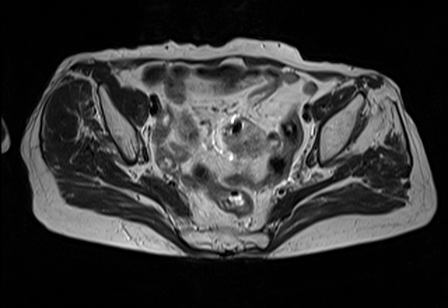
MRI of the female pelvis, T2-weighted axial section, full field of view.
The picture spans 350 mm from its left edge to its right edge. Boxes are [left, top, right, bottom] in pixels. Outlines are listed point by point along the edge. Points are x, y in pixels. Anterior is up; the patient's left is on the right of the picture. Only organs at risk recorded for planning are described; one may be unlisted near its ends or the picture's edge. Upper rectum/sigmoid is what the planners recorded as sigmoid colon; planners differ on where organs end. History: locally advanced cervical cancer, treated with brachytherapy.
The slice passes about 4 cm above the center of the femoral heads. This slice includes the upper rectum/sigmoid colon. The upper rectum/sigmoid colon is seen across the midline.
The upper rectum/sigmoid colon lies at outline 198,164 202,167 207,165 219,178 221,185 248,192 254,199 254,209 245,216 235,216 221,210 206,191 195,182 195,167.